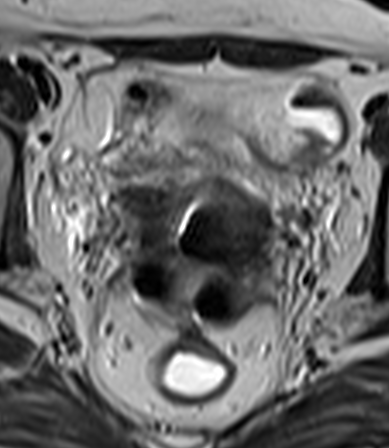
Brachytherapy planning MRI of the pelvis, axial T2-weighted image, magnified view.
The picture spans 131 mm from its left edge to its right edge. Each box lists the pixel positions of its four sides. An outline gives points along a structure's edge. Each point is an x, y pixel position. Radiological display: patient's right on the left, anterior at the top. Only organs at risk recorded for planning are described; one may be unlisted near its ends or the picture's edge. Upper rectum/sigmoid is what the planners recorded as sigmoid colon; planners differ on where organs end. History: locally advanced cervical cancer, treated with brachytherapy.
This slice includes the bladder and the rectum. The bladder measures 1.7 x 1.2 cm (width x depth). The rectum is 2.7 x 2.5 cm in width and depth here.
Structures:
- Bladder: box left=120, top=79, right=171, bottom=112
- Rectum: box left=155, top=323, right=233, bottom=398